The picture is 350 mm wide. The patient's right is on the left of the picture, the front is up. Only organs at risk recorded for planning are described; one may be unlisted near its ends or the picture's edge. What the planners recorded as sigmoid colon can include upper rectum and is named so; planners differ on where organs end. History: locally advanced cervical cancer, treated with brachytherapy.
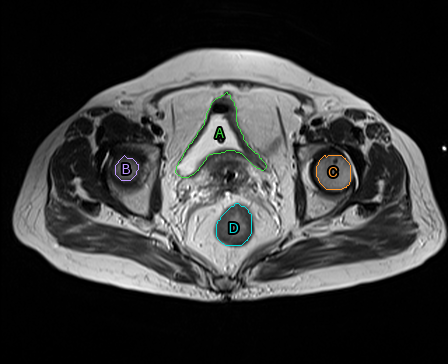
Pelvic MRI for brachytherapy planning, axial T2-weighted image, with some structures outlined and lettered.
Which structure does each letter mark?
A: bladder
B: right femoral head
C: left femoral head
D: rectum
The slice passes about 1.5 cm cranial to the center of the femoral heads.